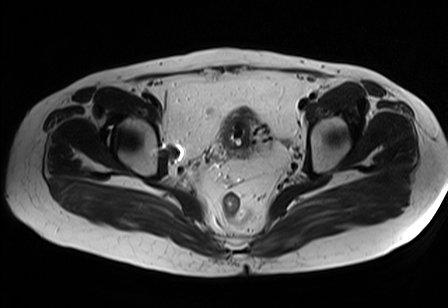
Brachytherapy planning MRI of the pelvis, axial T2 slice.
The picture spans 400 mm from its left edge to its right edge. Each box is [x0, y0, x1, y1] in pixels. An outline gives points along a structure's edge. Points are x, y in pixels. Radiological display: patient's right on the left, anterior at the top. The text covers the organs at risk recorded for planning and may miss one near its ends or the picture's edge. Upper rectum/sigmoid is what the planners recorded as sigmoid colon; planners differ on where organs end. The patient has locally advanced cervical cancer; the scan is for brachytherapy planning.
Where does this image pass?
The slice passes about 2 cm cranial to the center of the femoral heads.
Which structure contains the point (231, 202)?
Rectum.
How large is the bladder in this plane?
The urinary bladder measures 8 x 8 mm (width x depth).
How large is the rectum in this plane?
The rectum is 16 x 24 mm in width and depth here.
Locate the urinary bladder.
Box [206, 106, 213, 114].